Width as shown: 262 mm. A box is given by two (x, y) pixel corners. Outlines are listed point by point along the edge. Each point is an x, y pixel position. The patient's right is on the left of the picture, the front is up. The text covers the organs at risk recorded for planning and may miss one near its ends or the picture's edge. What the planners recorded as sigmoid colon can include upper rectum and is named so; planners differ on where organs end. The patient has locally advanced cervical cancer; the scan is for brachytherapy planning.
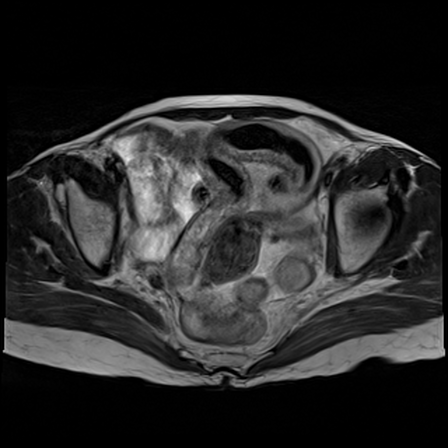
Pelvic MRI for brachytherapy planning, axial T2-weighted image.
The slice passes about 2.5 cm cranial to the center of the femoral heads. The bladder is 10 x 12 mm in width and depth on this image. This slice cuts the upper rectum/sigmoid in two places.
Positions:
- Bladder: box (190, 182)-(206, 202)
- Upper rectum/sigmoid (part 1): box (178, 277)-(269, 345)
- Upper rectum/sigmoid (part 2): box (273, 256)-(313, 292)